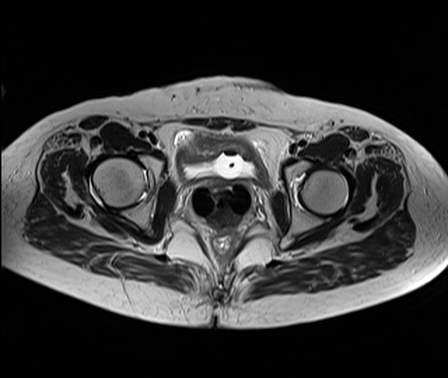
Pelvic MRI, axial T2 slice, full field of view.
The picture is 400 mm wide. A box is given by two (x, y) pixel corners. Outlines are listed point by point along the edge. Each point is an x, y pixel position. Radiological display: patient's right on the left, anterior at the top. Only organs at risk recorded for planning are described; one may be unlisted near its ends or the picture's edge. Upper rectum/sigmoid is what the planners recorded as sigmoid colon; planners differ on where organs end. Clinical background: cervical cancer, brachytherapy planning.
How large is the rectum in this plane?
The rectum is 22 x 21 mm in width and depth here.
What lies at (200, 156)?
Bladder.
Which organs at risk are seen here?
Organs at risk on this slice: the bladder, the rectum and both femoral heads.
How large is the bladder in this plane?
The bladder is 84 x 52 mm in width and depth on this image.
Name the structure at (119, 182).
Right femoral head.
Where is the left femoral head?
Outline (319, 171) (340, 174) (346, 181) (346, 199) (333, 213) (314, 213) (304, 205) (304, 188) (311, 177).